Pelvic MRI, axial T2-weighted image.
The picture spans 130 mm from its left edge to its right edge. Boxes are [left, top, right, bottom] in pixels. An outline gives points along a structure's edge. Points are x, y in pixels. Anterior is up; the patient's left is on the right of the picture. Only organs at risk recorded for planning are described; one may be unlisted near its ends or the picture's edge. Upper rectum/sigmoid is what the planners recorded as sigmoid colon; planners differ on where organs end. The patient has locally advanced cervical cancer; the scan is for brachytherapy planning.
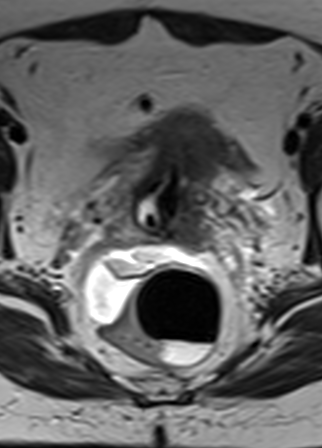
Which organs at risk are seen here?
Organs at risk on this image: the bladder and the rectum.
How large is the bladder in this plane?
The bladder is 7 x 7 mm in width and depth on this image.
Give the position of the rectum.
Outline 169,261 182,261 204,272 219,288 225,304 219,340 193,367 143,362 109,343 98,333 106,322 122,314 146,277.
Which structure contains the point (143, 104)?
Bladder.
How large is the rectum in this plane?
The rectum measures 52 x 44 mm (width x depth).